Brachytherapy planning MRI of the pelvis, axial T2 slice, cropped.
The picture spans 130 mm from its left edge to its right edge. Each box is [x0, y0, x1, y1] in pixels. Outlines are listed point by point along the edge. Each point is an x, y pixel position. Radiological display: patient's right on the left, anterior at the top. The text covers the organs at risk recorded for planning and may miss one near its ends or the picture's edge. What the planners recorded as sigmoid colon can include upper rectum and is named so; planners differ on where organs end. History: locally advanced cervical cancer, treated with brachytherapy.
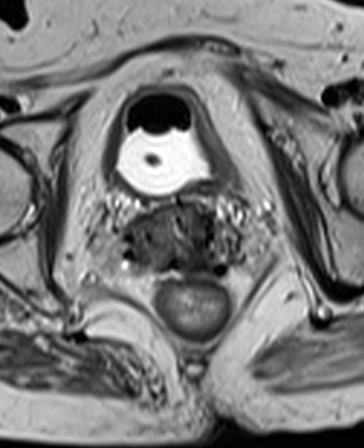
This slice includes the urinary bladder and the rectum. The urinary bladder measures 4.9 x 4.1 cm (width x depth).
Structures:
- Urinary bladder: box [101, 81, 239, 196]
- Rectum: box [159, 281, 231, 338]